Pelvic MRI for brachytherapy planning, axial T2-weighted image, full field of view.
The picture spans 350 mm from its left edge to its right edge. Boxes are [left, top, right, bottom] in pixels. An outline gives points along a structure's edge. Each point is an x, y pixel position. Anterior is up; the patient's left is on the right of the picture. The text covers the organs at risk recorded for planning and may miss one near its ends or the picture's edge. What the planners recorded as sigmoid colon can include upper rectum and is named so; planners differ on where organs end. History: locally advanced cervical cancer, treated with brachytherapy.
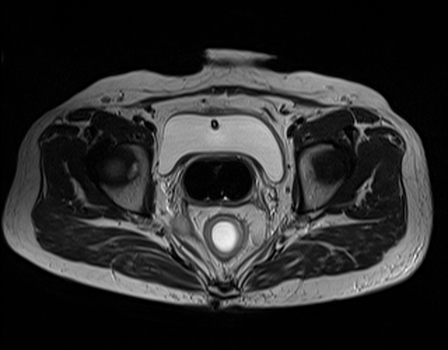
The slice passes about 2 cm cranial to the center of the femoral heads. Organs at risk on this image: the urinary bladder, the rectum and both femoral heads. The urinary bladder measures 98 x 57 mm (width x depth).
The urinary bladder lies at outline 212,109 240,111 263,116 276,132 283,149 283,175 273,181 254,156 241,151 191,153 182,157 167,175 161,175 158,172 158,147 167,119 181,111.
The rectum occupies outline 214,216 234,216 242,224 242,241 228,258 217,258 205,242 203,226.
Right femoral head: outline 111,151 123,151 135,160 135,167 125,179 111,179 101,170 102,158.
The left femoral head is seen at outline 328,151 342,156 347,163 345,172 338,179 335,179 332,182 321,181 317,177 315,172 317,157 319,154.